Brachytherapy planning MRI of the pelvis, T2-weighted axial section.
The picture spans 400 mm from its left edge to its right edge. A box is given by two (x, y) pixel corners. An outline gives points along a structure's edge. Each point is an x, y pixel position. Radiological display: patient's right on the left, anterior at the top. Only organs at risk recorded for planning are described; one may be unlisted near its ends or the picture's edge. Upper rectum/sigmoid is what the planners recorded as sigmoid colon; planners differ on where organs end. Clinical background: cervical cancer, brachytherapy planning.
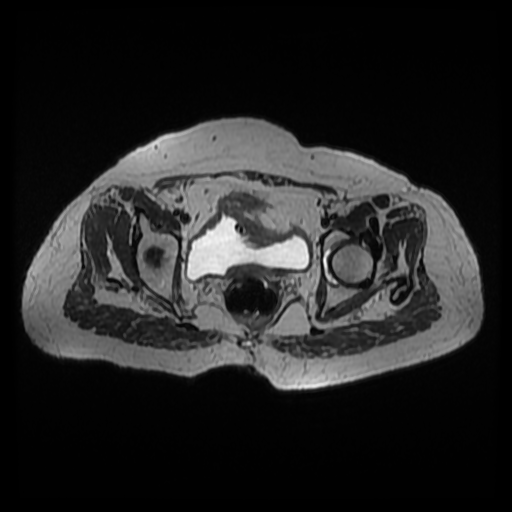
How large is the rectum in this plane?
The rectum is 24 x 9 mm in width and depth here.
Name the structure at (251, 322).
Rectum.
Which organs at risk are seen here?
Organs at risk on this slice: the bladder, the rectum and the left femoral head.
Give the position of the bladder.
Outline (229, 192) (247, 193) (265, 201) (265, 206) (246, 214) (262, 226) (274, 232) (287, 232) (293, 228) (306, 232) (315, 252) (307, 269) (288, 271) (250, 266) (232, 269) (223, 277) (187, 279) (184, 269) (188, 245) (216, 212) (220, 196).
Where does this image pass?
This image is taken about 1 cm cranial to the center of the femoral heads.
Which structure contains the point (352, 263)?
Left femoral head.